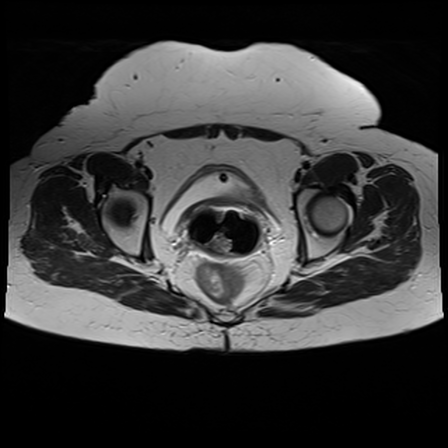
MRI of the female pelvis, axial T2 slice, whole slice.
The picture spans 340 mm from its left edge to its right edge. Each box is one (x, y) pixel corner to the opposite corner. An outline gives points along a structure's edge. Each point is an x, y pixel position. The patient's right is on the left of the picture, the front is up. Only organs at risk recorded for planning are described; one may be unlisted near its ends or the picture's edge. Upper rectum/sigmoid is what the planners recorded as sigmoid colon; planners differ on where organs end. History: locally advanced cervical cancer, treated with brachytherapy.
The slice passes about 2 cm above the center of the femoral heads. Organs at risk on this slice: the urinary bladder, the rectum and the left femoral head. The urinary bladder measures 92 x 57 mm (width x depth). The rectum is 36 x 33 mm in width and depth here.
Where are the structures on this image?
Urinary bladder: outline 210,163 240,168 261,191 280,227 276,230 251,203 231,196 214,196 192,203 184,212 174,233 165,237 160,230 163,212 179,188 199,168.
The rectum lies at box (196, 262) to (243, 304).
The left femoral head is seen at box (312, 196) to (343, 230).